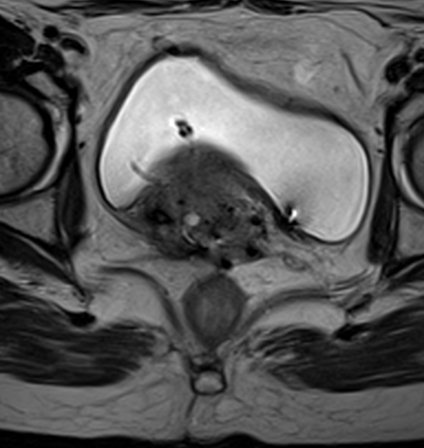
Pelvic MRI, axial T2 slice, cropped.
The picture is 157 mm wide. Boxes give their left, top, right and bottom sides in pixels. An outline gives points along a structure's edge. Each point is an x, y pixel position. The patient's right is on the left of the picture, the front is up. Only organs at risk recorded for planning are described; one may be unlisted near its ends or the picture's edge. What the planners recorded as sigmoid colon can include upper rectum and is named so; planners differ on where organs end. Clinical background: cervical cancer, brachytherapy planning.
The rectum is 2.0 x 2.6 cm in width and depth here. A gap of 30 mm separates the urinary bladder from the rectum on this image.
Urinary bladder: outline (166, 47) (197, 47) (239, 85) (350, 124) (365, 146) (358, 230) (345, 239) (305, 237) (281, 217) (255, 177) (219, 149) (173, 153) (131, 208) (102, 195) (100, 135) (109, 109) (127, 78).
Rectum: outline (217, 277) (224, 277) (237, 286) (241, 294) (241, 310) (228, 334) (219, 343) (206, 345) (193, 332) (188, 319) (188, 297) (202, 281).